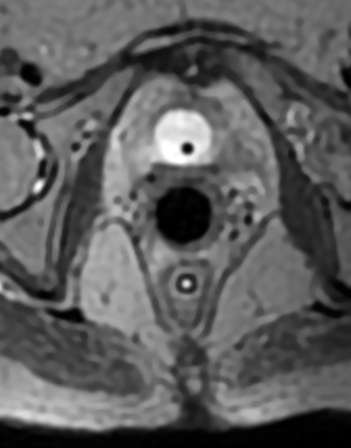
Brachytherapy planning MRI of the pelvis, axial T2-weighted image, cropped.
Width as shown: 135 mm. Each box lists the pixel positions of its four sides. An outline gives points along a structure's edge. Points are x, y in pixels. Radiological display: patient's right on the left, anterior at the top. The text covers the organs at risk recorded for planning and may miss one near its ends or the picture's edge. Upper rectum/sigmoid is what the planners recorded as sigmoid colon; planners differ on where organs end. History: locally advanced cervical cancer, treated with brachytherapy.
The bladder measures 56 x 40 mm (width x depth). A gap of 34 mm separates the bladder from the rectum on this image.
The bladder occupies outline (157, 80) (184, 84) (228, 105) (259, 138) (262, 172) (161, 163) (147, 180) (128, 180) (120, 140) (138, 101).
The rectum lies at outline (199, 257) (207, 264) (207, 282) (199, 303) (199, 314) (195, 322) (180, 324) (176, 322) (163, 297) (161, 280) (174, 266).